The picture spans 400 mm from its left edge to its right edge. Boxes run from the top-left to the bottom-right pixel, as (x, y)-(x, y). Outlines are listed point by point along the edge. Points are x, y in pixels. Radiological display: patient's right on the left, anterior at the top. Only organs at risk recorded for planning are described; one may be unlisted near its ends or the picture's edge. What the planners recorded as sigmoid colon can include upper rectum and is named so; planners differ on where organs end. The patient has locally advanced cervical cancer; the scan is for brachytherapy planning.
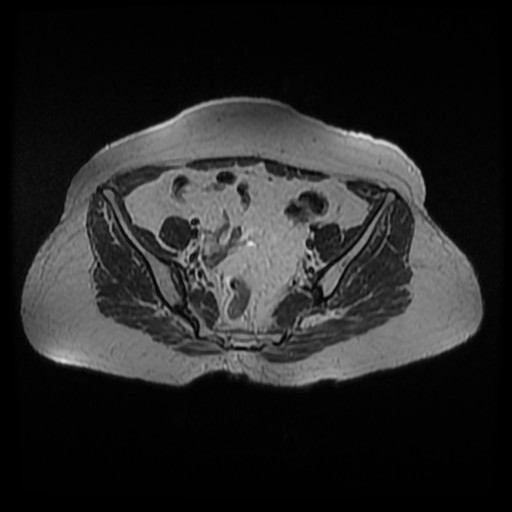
Brachytherapy planning MRI of the pelvis, axial T2-weighted image.
The slice passes about 6 cm cranial to the center of the femoral heads. The upper rectum/sigmoid colon is seen to the patient's right of the midline.
Positions:
- Upper rectum/sigmoid colon: box (226, 275)-(251, 318)